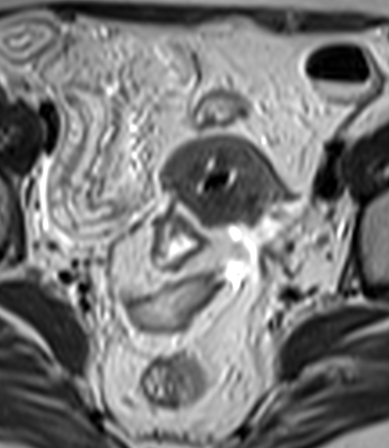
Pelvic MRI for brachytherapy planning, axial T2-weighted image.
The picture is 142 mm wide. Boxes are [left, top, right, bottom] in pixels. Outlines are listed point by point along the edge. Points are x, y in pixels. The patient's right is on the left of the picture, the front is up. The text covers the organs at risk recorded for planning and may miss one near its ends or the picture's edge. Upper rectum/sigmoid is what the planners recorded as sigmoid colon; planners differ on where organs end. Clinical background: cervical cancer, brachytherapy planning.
Organs at risk on this image: the upper rectum/sigmoid colon. This slice cuts the upper rectum/sigmoid colon in two places.
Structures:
- Upper rectum/sigmoid colon (part 1): box [126, 273, 218, 333]
- Upper rectum/sigmoid colon (part 2): box [144, 352, 204, 408]